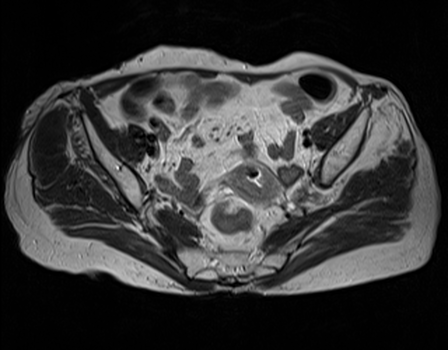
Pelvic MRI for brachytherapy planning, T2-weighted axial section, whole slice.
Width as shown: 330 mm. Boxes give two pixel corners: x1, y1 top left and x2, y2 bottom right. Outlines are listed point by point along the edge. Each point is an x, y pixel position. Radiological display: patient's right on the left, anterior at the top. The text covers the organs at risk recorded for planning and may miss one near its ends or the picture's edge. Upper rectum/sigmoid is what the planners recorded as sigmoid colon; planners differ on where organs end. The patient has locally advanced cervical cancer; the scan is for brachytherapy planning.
This image is taken about 5 cm cranial to the center of the femoral heads. Organs at risk on this image: the upper rectum/sigmoid. The upper rectum/sigmoid is seen across the midline.
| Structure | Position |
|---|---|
| upper rectum/sigmoid | outline 223,198 228,200 227,213 242,209 249,213 249,223 238,233 220,233 210,223 210,213 |